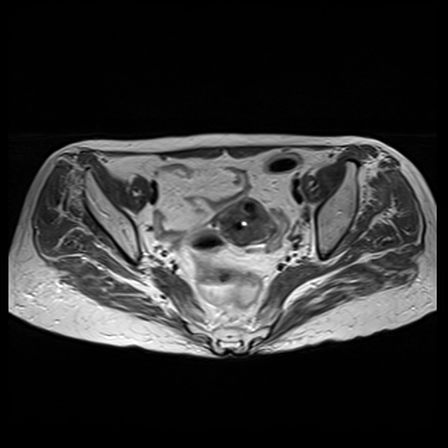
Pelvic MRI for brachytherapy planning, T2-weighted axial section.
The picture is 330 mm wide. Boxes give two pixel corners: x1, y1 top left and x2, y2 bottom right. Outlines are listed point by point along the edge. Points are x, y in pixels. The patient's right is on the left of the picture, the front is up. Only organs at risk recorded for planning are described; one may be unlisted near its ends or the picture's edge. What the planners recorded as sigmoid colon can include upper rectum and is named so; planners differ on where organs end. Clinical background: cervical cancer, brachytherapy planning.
This image is taken about 4.5 cm above the center of the femoral heads. This slice includes the upper rectum/sigmoid. The upper rectum/sigmoid lies across the midline.
On this image:
- Upper rectum/sigmoid: outline 203,230 213,230 227,241 223,256 226,268 254,270 261,277 262,287 249,304 240,305 227,300 221,305 216,305 198,290 195,262 189,255 188,242